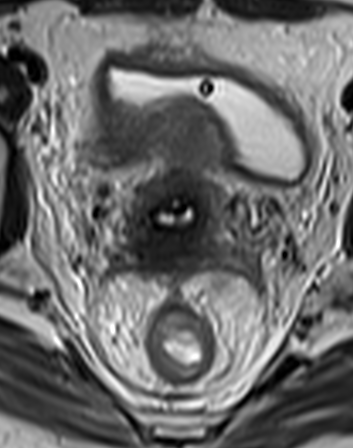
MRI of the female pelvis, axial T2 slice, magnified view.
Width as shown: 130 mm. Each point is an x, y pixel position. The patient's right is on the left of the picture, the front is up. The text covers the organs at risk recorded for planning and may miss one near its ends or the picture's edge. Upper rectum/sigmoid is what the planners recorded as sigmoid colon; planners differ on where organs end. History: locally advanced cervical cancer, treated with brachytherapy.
Organs at risk on this image: the bladder and the rectum.
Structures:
- Bladder: (263, 130)
- Rectum: (181, 344)